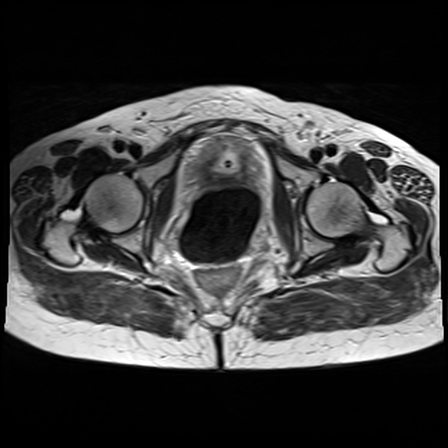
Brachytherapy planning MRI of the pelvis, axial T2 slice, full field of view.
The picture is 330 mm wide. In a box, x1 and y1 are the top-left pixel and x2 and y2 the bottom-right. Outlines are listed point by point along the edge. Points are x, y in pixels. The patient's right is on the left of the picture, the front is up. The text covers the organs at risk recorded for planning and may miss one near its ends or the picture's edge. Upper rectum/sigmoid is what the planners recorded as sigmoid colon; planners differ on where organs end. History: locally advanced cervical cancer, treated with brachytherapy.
The slice passes about 1 cm below the center of the femoral heads. This slice includes the bladder and the rectum. The bladder is 59 x 38 mm in width and depth on this image.
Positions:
- Bladder: box x1=182 y1=136 x2=261 y2=187
- Rectum: box x1=190 y1=265 x2=241 y2=297